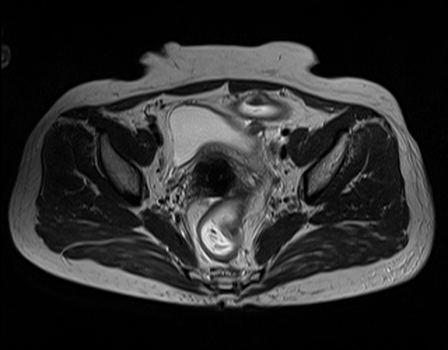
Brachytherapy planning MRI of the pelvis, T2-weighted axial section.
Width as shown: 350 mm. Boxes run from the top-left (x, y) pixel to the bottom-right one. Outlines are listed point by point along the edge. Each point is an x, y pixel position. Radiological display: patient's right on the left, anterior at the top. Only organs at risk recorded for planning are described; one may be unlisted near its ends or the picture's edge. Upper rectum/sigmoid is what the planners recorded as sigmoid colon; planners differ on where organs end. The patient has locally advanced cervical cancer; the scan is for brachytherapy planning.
The slice passes about 4.5 cm above the center of the femoral heads. Organs at risk on this slice: the bladder and the upper rectum/sigmoid colon. The bladder is 70 x 50 mm in width and depth on this image. The upper rectum/sigmoid colon is seen across the midline.
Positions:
- Bladder: box (169, 102) to (258, 166)
- Upper rectum/sigmoid colon: box (196, 197) to (243, 258)